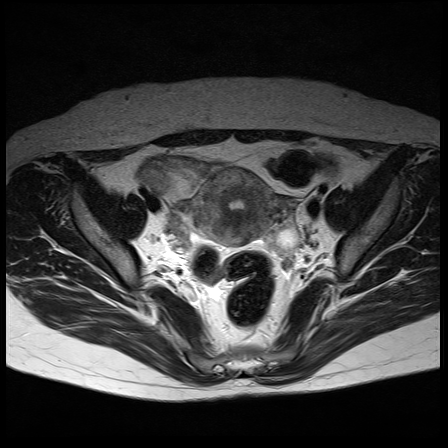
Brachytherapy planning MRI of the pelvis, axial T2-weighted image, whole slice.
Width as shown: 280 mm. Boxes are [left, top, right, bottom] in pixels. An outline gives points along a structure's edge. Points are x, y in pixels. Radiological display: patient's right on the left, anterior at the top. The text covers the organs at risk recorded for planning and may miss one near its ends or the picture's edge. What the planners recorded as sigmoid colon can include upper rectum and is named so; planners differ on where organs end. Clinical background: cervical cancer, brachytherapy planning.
The slice passes about 5 cm cranial to the center of the femoral heads. Organs at risk on this image: the upper rectum/sigmoid colon. The upper rectum/sigmoid colon lies across the midline.
Positions:
- Upper rectum/sigmoid colon: outline 204,245 210,246 216,252 221,267 236,250 260,251 270,255 273,264 273,295 257,324 250,328 238,326 227,315 231,292 246,278 228,278 214,285 203,285 194,279 193,256 196,248